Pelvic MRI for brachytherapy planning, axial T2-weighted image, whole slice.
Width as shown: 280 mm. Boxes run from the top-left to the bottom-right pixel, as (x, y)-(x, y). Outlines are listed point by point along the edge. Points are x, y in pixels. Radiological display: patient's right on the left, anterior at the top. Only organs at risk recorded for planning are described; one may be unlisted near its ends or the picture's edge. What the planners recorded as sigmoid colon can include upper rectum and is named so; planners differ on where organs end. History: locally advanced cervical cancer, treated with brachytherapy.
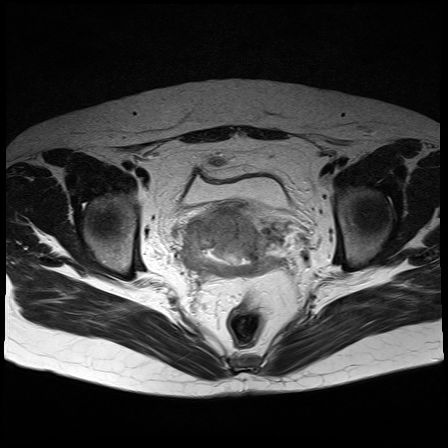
The slice passes about 2 cm above the center of the femoral heads. The urinary bladder measures 7.3 x 2.7 cm (width x depth).
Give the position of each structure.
The urinary bladder lies at box (180, 168)-(296, 210).
The rectum is seen at box (225, 303)-(266, 348).
The right femoral head lies at box (87, 202)-(125, 240).
Left femoral head: box (348, 194)-(387, 235).